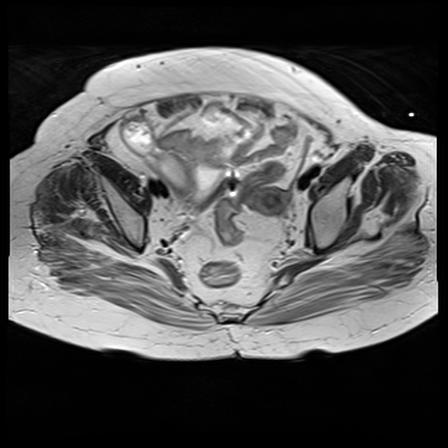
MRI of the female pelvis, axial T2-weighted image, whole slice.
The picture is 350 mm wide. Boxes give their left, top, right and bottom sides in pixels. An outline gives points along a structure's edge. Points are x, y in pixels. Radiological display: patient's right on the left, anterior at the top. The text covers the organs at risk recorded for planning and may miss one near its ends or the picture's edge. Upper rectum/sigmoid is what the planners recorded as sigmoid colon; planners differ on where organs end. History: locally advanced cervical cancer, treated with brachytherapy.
The slice passes about 2.5 cm above the center of the femoral heads. Organs at risk on this image: the bladder, the rectum and the upper rectum/sigmoid colon. The bladder is 22 x 35 mm in width and depth on this image. The rectum measures 32 x 23 mm (width x depth). The upper rectum/sigmoid colon lies across the midline.
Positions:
- Bladder: outline (196, 158) (203, 164) (217, 164) (220, 167) (217, 177) (210, 185) (206, 193) (198, 202) (193, 199) (193, 191) (196, 182) (196, 168) (193, 161)
- Rectum: outline (213, 261) (231, 262) (237, 266) (238, 279) (233, 286) (226, 289) (210, 289) (202, 283) (199, 272) (203, 266)
- Upper rectum/sigmoid colon: outline (269, 161) (280, 163) (283, 167) (282, 174) (276, 178) (272, 177) (269, 178) (241, 199) (231, 217) (231, 224) (238, 231) (240, 237) (234, 242) (227, 242) (221, 240) (216, 230) (213, 219) (214, 210) (224, 198) (235, 189) (242, 178) (262, 164)